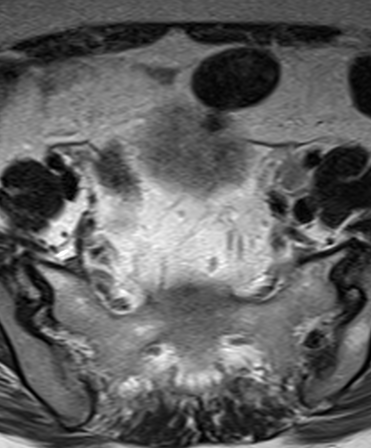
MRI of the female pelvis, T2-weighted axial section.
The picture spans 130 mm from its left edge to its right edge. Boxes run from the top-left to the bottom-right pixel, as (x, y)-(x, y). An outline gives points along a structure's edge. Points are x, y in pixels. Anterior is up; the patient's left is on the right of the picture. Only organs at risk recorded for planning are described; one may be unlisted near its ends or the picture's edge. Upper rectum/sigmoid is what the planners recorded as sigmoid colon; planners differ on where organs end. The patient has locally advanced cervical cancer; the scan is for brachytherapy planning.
Organs at risk on this slice: the upper rectum/sigmoid colon. The upper rectum/sigmoid colon lies to the patient's right of the midline.
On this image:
- Upper rectum/sigmoid colon: outline (113, 140) (125, 145) (129, 163) (145, 184) (145, 201) (136, 211) (117, 208) (93, 179) (95, 156)